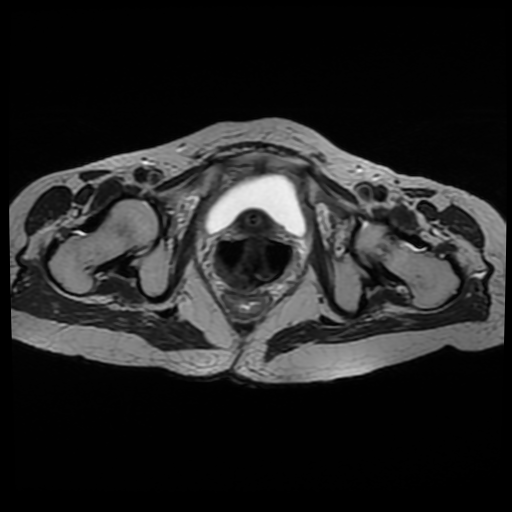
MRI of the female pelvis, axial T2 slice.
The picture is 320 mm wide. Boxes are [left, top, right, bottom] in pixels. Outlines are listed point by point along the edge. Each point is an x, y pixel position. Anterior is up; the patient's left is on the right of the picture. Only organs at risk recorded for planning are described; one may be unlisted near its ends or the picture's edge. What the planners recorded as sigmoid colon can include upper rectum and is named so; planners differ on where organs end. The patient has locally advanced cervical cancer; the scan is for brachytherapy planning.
This image is taken about 1.5 cm caudal to the center of the femoral heads. Organs at risk on this image: the urinary bladder and the rectum. The urinary bladder measures 66 x 41 mm (width x depth). The urinary bladder and the rectum lie 37 mm apart at their closest.
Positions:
- Urinary bladder: box [203, 171, 307, 235]
- Rectum: box [224, 291, 270, 318]